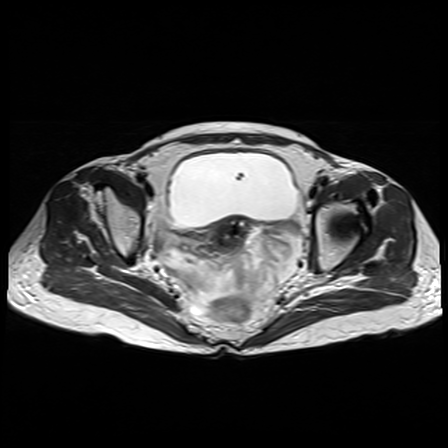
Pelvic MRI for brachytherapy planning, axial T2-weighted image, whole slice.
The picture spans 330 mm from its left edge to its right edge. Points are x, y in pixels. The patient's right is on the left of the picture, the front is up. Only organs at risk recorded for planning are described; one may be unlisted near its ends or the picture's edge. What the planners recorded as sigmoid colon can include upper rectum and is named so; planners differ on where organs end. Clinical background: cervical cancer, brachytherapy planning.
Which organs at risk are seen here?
This slice includes the bladder, the upper rectum/sigmoid colon and the left femoral head.
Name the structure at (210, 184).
Bladder.
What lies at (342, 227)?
Left femoral head.
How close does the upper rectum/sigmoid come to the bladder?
The upper rectum/sigmoid colon comes within 4 mm of the bladder.
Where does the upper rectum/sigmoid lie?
The upper rectum/sigmoid colon is seen across the midline.
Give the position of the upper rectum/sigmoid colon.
(266, 263).